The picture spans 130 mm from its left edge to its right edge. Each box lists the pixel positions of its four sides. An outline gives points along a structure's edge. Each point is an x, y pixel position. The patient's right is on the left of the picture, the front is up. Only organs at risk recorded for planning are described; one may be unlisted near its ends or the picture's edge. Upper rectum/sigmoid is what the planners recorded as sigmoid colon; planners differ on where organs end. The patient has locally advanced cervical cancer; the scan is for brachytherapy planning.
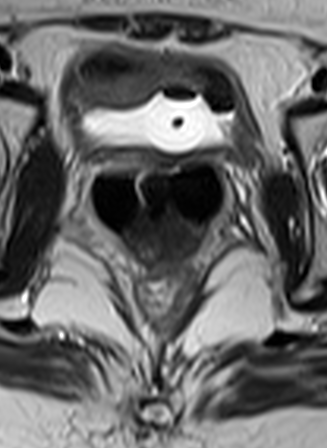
Pelvic MRI, T2-weighted axial section.
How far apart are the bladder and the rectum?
A gap of 48 mm separates the bladder from the rectum on this image.
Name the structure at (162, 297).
Rectum.
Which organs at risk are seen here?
Organs at risk on this image: the bladder and the rectum.
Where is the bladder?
Box left=63, top=41, right=260, bottom=166.
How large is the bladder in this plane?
The bladder is 79 x 50 mm in width and depth on this image.